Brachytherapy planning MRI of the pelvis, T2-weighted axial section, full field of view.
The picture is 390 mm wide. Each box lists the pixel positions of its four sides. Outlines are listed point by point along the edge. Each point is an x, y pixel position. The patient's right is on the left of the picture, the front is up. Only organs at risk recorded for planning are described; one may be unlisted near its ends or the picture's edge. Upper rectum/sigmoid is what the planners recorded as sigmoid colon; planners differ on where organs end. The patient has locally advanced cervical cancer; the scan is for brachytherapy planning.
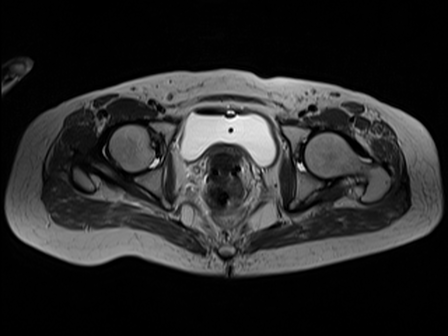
Level: near the center of the femoral heads. The urinary bladder measures 8.8 x 5.2 cm (width x depth). The urinary bladder and the rectum lie 40 mm apart at their closest. In this plane the right femoral head is 4.5 cm across and the left 5.2 cm.
[{"name": "urinary bladder", "at": "box left=181, top=106, right=280, bottom=166"}, {"name": "rectum", "at": "box left=213, top=209, right=248, bottom=227"}, {"name": "right femoral head", "at": "box left=109, top=125, right=157, bottom=171"}, {"name": "left femoral head", "at": "box left=304, top=133, right=359, bottom=177"}]